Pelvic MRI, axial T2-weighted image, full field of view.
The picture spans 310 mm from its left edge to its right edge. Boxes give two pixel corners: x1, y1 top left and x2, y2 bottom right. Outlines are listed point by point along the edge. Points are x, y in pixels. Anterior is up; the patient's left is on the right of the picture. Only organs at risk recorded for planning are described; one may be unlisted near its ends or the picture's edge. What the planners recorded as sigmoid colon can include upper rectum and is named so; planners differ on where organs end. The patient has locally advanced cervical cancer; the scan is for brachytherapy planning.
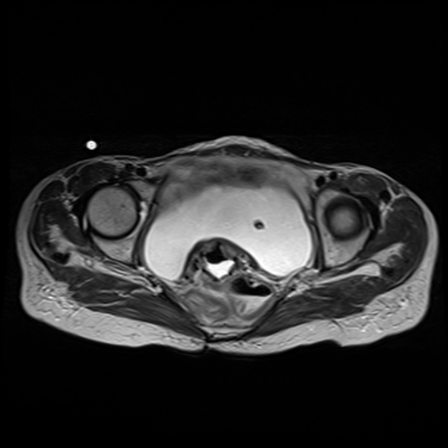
This image is taken about 1 cm cranial to the center of the femoral heads. Organs at risk on this image: the urinary bladder, the upper rectum/sigmoid colon and both femoral heads. The urinary bladder measures 11.8 x 6.7 cm (width x depth). The upper rectum/sigmoid colon lies across the midline. The upper rectum/sigmoid colon comes within 6 mm of the urinary bladder.
The urinary bladder occupies outline 212,184 251,189 277,185 290,192 300,203 312,240 308,262 291,273 272,275 237,244 213,237 198,242 191,249 179,276 163,279 150,272 143,259 143,244 157,212 181,196.
The upper rectum/sigmoid colon occupies outline 238,275 256,277 275,287 276,297 268,308 249,318 226,315 212,321 186,303 185,296 189,290 217,284.
The right femoral head occupies outline 105,186 122,188 135,202 133,226 128,233 118,237 107,237 98,233 91,227 87,219 87,209 91,198 95,192.
Left femoral head: outline 339,203 352,206 360,214 359,227 352,235 336,235 329,228 329,213.